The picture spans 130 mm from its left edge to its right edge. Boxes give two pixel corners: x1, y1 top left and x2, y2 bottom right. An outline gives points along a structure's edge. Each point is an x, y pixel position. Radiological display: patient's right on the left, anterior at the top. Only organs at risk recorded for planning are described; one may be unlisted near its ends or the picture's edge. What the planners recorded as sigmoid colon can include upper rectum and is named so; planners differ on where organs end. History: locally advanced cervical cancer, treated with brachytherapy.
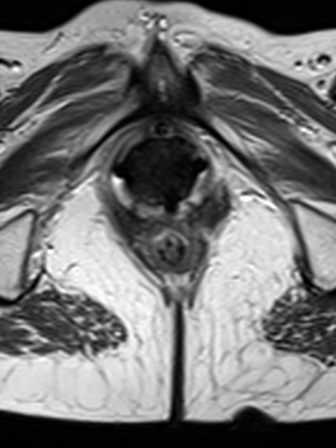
MRI of the female pelvis, axial T2 slice, cropped.
Organs at risk on this image: the rectum. The rectum measures 2.2 x 1.7 cm (width x depth).
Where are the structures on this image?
Rectum: box x1=141 y1=228 x2=196 y2=271.